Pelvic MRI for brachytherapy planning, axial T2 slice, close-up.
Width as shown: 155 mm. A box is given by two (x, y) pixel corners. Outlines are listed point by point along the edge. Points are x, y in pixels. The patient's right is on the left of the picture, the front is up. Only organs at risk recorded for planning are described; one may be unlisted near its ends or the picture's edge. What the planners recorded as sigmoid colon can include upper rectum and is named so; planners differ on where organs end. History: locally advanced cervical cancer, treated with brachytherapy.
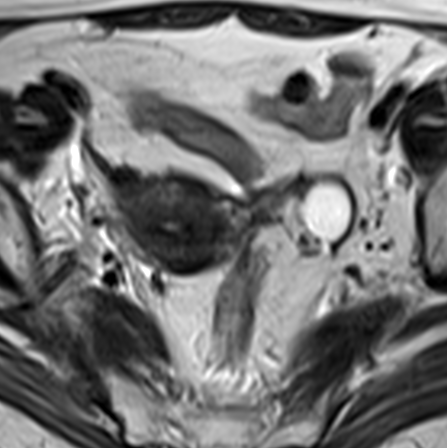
The upper rectum/sigmoid lies across the midline.
The upper rectum/sigmoid occupies outline (140, 94) (185, 104) (220, 120) (239, 133) (262, 159) (268, 178) (271, 246) (252, 288) (249, 342) (236, 368) (223, 368) (210, 358) (210, 339) (220, 291) (249, 249) (252, 204) (226, 165) (143, 130) (130, 117) (130, 107).